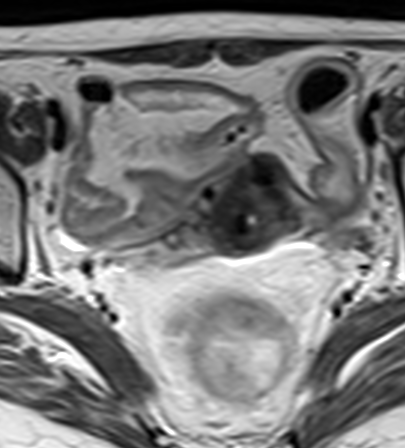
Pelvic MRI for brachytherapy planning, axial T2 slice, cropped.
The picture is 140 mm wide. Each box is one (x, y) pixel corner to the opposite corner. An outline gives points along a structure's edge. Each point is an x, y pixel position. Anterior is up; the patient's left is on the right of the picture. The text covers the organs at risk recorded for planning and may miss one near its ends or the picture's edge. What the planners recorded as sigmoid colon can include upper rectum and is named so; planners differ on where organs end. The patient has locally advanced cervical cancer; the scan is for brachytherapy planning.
Organs at risk on this slice: the rectum. The rectum is 44 x 38 mm in width and depth here.
Positions:
- Rectum: outline 207,293 255,296 267,302 293,341 290,365 267,389 246,401 225,401 204,392 171,359 171,320 192,299